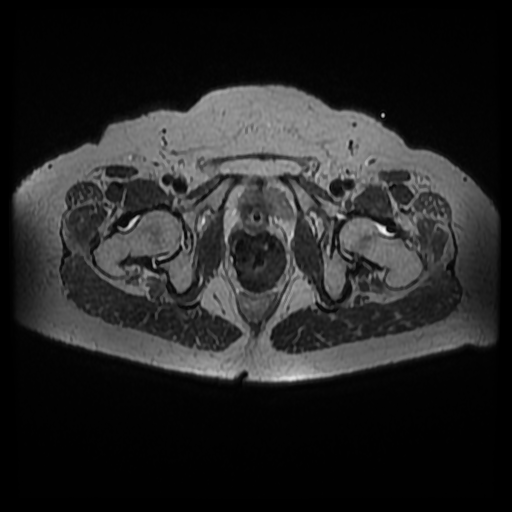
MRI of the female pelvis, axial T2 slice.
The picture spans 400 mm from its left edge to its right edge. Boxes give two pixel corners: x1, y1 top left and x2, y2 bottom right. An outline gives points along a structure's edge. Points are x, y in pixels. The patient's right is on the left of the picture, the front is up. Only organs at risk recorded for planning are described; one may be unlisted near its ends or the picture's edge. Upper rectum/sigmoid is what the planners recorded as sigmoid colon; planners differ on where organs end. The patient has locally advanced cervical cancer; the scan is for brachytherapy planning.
The slice passes about 1.5 cm caudal to the center of the femoral heads. The rectum is 2.9 x 2.0 cm in width and depth here. The urinary bladder and the rectum lie 58 mm apart at their closest.
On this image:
- Urinary bladder: outline 257,177 263,179 287,197 294,209 294,217 291,220 275,215 261,206 248,204 243,200 244,193
- Rectum: outline 242,293 245,293 252,299 262,298 272,293 275,296 275,301 260,318 249,318 239,306 239,296